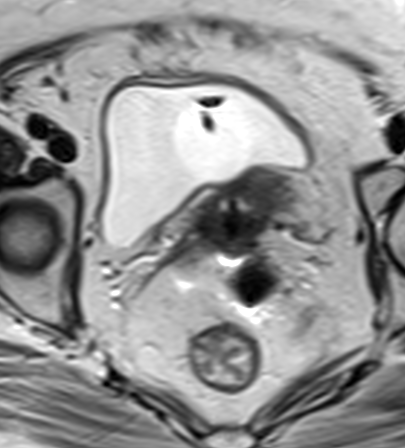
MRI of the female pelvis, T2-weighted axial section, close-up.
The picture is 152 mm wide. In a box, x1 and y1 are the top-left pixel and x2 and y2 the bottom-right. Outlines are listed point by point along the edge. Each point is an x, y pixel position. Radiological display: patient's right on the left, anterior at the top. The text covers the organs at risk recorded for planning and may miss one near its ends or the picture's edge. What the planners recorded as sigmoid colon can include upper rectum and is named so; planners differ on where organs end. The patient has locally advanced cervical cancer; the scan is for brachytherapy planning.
The bladder is 82 x 63 mm in width and depth on this image. The bladder and the rectum lie 42 mm apart at their closest.
The bladder occupies box x1=93 y1=76 x2=310 y2=243.
The rectum lies at box x1=189 y1=326 x2=261 y2=391.
The right femoral head lies at box x1=0 y1=206 x2=51 y2=261.